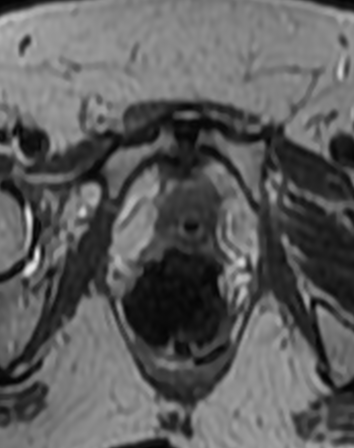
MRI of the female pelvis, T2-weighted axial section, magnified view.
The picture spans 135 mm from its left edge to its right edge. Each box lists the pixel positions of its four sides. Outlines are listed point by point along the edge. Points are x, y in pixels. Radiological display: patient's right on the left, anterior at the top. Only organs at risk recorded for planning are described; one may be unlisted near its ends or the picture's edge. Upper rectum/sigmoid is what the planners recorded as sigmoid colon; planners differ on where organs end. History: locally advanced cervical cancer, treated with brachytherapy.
The bladder measures 2.7 x 1.9 cm (width x depth).
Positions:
- Bladder: box left=154, top=178, right=223, bottom=227